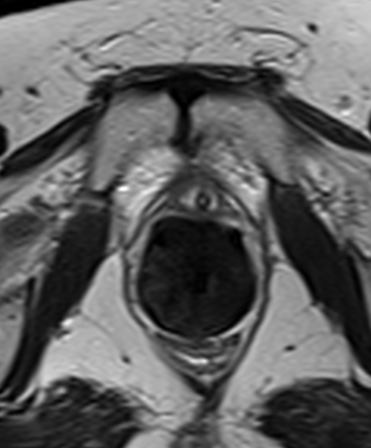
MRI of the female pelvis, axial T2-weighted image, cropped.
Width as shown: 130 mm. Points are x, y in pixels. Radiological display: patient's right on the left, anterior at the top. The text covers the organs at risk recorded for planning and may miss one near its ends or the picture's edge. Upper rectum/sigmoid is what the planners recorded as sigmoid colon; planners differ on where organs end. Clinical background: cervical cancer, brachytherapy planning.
The rectum measures 2.8 x 1.4 cm (width x depth).
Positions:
- Rectum: (214, 357)